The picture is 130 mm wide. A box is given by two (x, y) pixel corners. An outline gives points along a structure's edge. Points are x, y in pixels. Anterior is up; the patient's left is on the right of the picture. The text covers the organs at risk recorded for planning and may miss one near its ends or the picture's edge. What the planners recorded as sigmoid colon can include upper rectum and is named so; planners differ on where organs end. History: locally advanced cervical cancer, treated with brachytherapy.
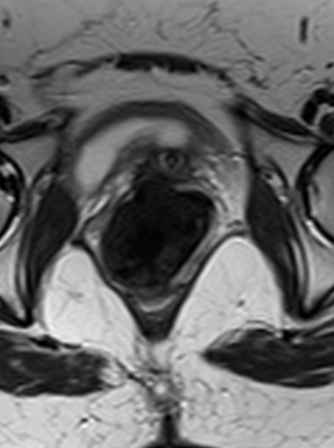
Brachytherapy planning MRI of the pelvis, T2-weighted axial section, close-up.
The urinary bladder is 60 x 35 mm in width and depth on this image.
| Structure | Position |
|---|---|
| urinary bladder | box (70, 101)-(224, 190) |